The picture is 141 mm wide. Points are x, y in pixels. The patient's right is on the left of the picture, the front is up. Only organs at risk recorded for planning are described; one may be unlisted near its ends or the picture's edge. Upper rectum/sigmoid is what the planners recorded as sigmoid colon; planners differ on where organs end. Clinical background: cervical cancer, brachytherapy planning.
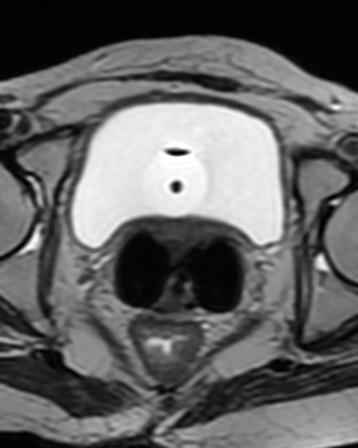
MRI of the female pelvis, axial T2 slice, close-up.
This slice includes the urinary bladder and the rectum. The rectum measures 2.9 x 2.8 cm (width x depth). A gap of 31 mm separates the urinary bladder from the rectum on this image.
Positions:
- Urinary bladder: (160, 153)
- Rectum: (168, 349)